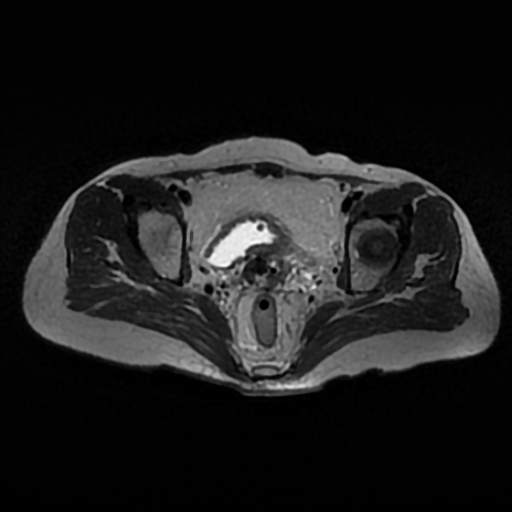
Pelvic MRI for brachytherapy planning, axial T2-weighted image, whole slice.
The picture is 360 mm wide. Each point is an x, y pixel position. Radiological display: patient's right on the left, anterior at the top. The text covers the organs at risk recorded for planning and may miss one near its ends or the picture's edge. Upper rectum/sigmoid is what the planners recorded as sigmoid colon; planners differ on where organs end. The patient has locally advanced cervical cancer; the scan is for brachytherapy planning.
The slice passes about 2.5 cm above the center of the femoral heads. The rectum measures 1.7 x 3.7 cm (width x depth).
[{"name": "urinary bladder", "at": "(236, 241)"}, {"name": "rectum", "at": "(265, 311)"}, {"name": "left femoral head", "at": "(375, 247)"}]